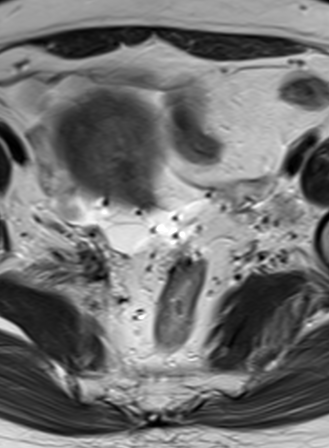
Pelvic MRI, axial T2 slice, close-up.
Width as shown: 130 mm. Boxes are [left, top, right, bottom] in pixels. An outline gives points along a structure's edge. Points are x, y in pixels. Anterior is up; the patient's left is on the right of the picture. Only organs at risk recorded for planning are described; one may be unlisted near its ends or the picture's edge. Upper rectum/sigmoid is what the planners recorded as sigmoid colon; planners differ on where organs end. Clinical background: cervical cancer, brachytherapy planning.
Organs at risk on this image: the upper rectum/sigmoid colon. The upper rectum/sigmoid colon lies to the patient's left of the midline.
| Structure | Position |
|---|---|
| upper rectum/sigmoid colon | box [156, 254, 207, 345] |